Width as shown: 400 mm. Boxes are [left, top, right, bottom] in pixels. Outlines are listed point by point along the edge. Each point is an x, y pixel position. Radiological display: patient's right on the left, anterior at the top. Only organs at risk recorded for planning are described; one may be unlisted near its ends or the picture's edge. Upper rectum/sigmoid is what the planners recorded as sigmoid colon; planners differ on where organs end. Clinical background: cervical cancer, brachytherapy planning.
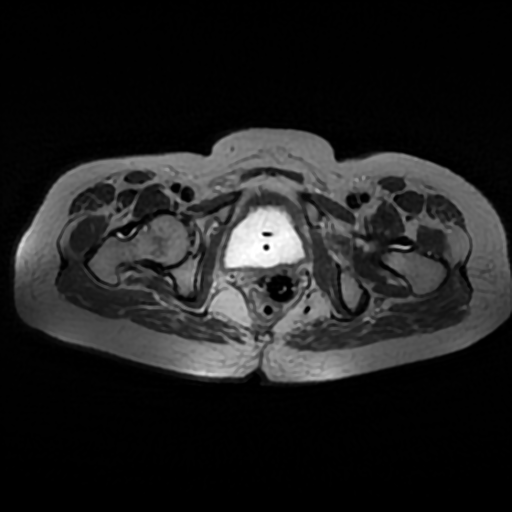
Pelvic MRI, axial T2-weighted image.
This image is taken about 2 cm caudal to the center of the femoral heads. The bladder is 7.0 x 6.4 cm in width and depth on this image.
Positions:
- Bladder: box [221, 190, 310, 271]
- Rectum: box [250, 288, 281, 321]